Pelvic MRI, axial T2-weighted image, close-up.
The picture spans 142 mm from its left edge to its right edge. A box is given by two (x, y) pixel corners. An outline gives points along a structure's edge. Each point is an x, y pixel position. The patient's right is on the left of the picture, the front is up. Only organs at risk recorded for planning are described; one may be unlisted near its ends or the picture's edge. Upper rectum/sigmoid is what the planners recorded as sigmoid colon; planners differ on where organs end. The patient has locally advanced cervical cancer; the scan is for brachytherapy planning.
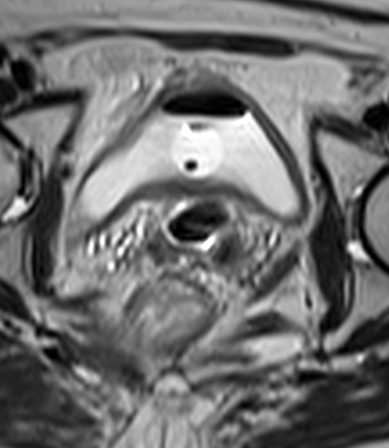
Organs at risk on this slice: the bladder and the rectum. The bladder measures 8.9 x 6.0 cm (width x depth). The rectum measures 2.9 x 2.6 cm (width x depth).
The bladder is seen at outline (188, 73) (213, 73) (274, 127) (307, 210) (289, 217) (235, 181) (170, 181) (123, 199) (73, 235) (66, 220) (98, 156).
The rectum lies at box (129, 276)-(207, 347).